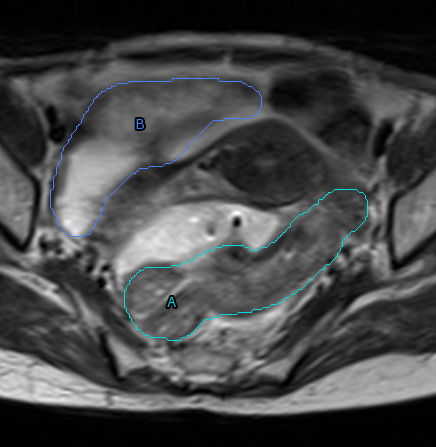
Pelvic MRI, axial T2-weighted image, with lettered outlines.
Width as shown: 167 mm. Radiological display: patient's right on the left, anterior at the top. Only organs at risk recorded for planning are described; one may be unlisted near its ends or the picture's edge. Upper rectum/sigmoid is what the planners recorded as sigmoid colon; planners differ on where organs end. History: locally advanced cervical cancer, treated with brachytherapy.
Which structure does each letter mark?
A: upper rectum/sigmoid
B: bladder
The upper rectum/sigmoid lies across the midline.